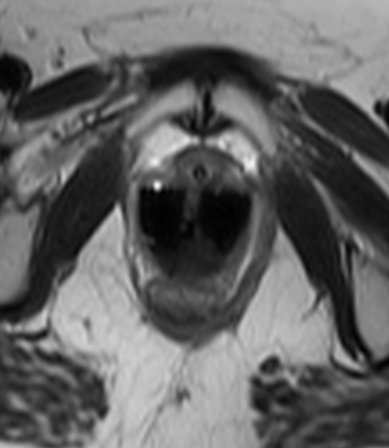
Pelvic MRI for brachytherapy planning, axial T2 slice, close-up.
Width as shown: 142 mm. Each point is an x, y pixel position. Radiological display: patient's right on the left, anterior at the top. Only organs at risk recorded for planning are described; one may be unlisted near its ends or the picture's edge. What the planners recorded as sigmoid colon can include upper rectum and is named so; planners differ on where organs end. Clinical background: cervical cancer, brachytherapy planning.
The rectum is 32 x 12 mm in width and depth here.
The rectum is seen at (166, 296).